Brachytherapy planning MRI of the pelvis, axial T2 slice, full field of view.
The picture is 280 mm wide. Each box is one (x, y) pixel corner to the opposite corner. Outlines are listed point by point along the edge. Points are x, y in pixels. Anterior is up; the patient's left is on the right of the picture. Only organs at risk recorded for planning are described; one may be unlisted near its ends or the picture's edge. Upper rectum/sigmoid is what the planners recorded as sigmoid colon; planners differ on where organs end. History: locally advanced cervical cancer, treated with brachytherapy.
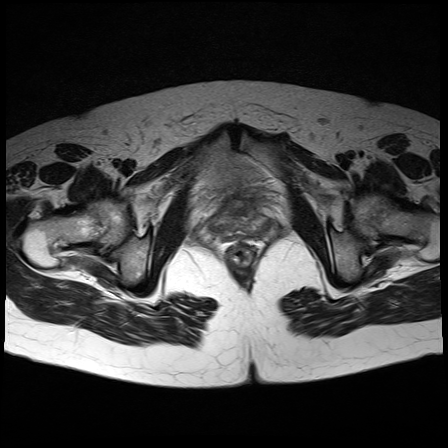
The slice passes about 1.5 cm caudal to the center of the femoral heads. Organs at risk on this image: the rectum. The rectum measures 21 x 28 mm (width x depth).
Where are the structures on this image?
Rectum: box (225, 244) to (258, 288).